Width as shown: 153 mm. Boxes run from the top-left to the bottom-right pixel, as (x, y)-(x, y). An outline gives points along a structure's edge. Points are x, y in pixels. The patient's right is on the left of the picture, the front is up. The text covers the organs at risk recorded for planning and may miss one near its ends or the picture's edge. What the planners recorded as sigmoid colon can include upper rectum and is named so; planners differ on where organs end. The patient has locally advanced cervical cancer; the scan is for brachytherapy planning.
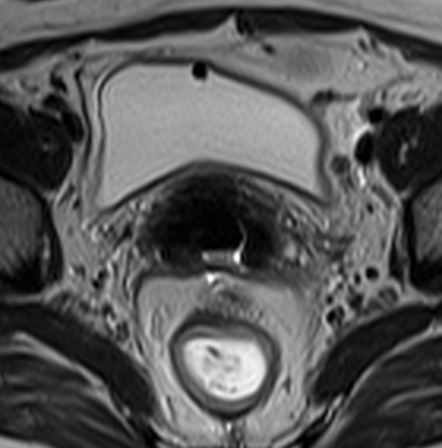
MRI of the female pelvis, T2-weighted axial section, magnified view.
The rectum is 39 x 36 mm in width and depth here.
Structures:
- Bladder: outline (137, 61) (219, 67) (301, 105) (323, 127) (323, 194) (307, 200) (276, 175) (225, 159) (187, 159) (150, 187) (131, 187) (108, 210) (99, 210) (93, 203) (99, 93) (112, 67)
- Rectum: outline (194, 314) (254, 323) (279, 345) (276, 374) (247, 412) (216, 415) (184, 386) (172, 336)